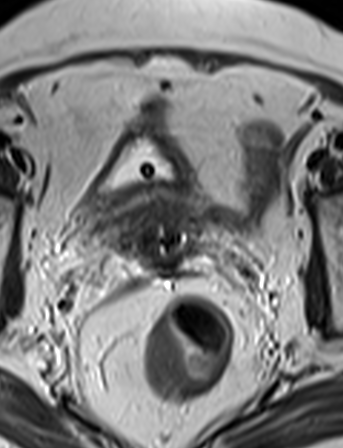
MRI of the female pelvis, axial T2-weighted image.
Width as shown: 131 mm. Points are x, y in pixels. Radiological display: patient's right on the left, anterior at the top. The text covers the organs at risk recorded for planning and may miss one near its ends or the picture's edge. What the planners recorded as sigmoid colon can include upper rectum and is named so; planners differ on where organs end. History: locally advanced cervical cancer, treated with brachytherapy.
The rectum is 3.5 x 4.2 cm in width and depth here.
Urinary bladder: (144, 158).
Rectum: (187, 347).